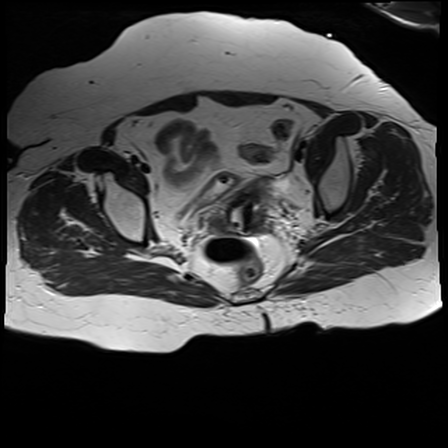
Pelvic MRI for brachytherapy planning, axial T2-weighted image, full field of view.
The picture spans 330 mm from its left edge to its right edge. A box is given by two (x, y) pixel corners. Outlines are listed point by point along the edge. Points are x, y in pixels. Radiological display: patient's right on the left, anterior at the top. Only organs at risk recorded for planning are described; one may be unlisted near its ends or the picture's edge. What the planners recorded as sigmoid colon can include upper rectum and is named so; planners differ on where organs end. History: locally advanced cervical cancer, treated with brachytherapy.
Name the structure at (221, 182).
Bladder.
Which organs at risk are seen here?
This slice includes the bladder and the rectum.
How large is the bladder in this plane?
The bladder is 51 x 41 mm in width and depth on this image.
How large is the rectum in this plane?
The rectum measures 53 x 40 mm (width x depth).
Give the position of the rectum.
Outline (212, 234) (238, 235) (254, 245) (263, 265) (261, 275) (245, 287) (224, 287) (195, 269) (193, 255) (203, 238).